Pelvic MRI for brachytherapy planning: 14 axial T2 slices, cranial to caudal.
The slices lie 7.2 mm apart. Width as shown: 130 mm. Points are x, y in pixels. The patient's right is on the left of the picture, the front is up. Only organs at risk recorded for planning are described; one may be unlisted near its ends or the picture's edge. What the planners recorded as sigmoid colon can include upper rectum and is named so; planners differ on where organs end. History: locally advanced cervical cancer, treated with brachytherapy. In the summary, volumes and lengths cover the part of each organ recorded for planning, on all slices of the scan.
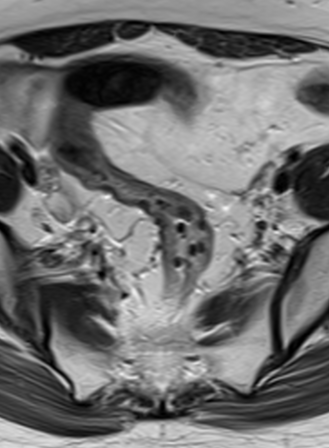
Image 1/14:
Points: upper rectum/sigmoid (185, 236). The upper rectum/sigmoid lies across the midline.
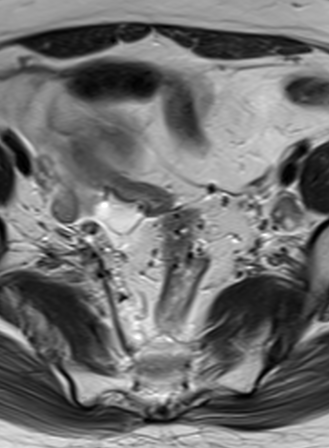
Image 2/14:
Points: upper rectum/sigmoid (187, 256). The upper rectum/sigmoid lies across the midline.
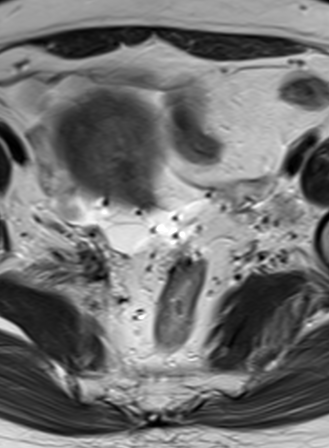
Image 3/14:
Points: upper rectum/sigmoid (185, 279). The upper rectum/sigmoid lies to the patient's left of the midline.
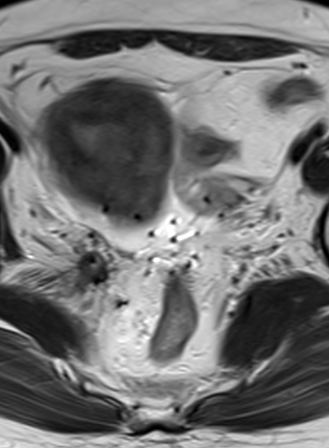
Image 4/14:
Points: upper rectum/sigmoid (178, 323). The upper rectum/sigmoid is seen to the patient's left of the midline.
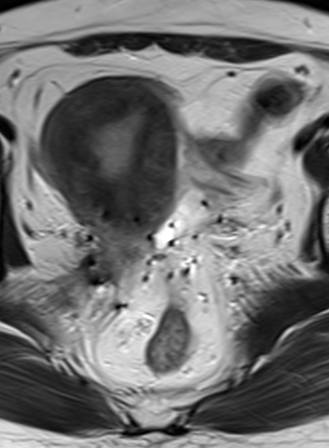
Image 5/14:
Points: rectum (163, 350).
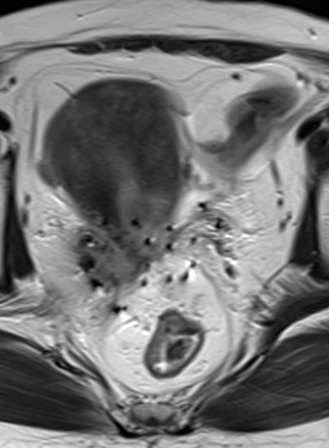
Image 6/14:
Points: rectum (178, 339). The rectum is 24 x 26 mm in width and depth here.
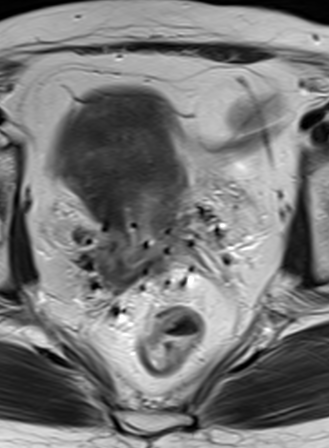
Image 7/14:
Points: rectum (165, 341).
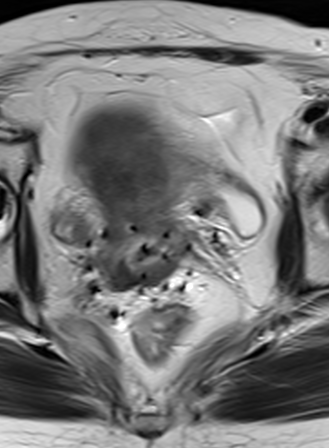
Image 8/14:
Points: urinary bladder (part 1) (67, 225), urinary bladder (part 2) (243, 211), rectum (151, 330). A gap of 34 mm separates the urinary bladder from the rectum on this image. The urinary bladder appears as two separate parts on this slice.
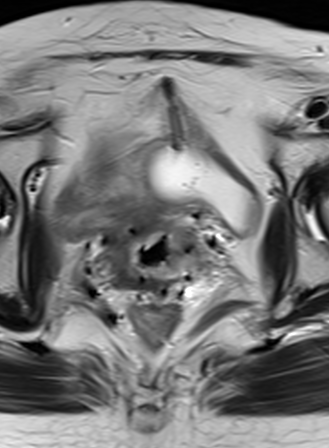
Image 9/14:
Points: urinary bladder (160, 154), rectum (153, 321).
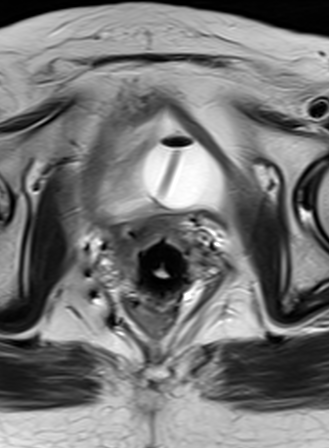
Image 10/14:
Points: urinary bladder (153, 158), rectum (154, 323). The urinary bladder measures 59 x 51 mm (width x depth). The urinary bladder and the rectum lie 29 mm apart at their closest.
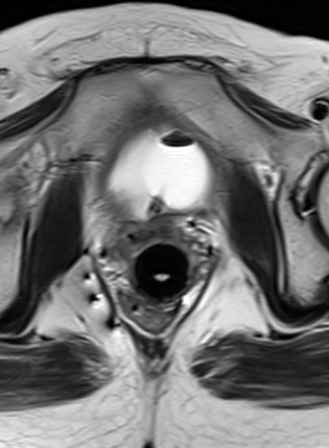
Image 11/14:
Points: urinary bladder (160, 163), rectum (156, 318).
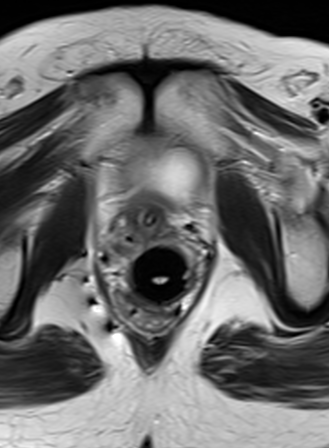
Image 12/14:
Points: urinary bladder (174, 174), rectum (147, 319). The urinary bladder is 31 x 25 mm in width and depth on this image. The rectum is 28 x 16 mm in width and depth here.
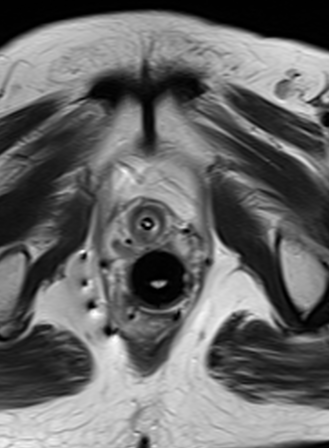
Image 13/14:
Points: urinary bladder (178, 185), rectum (149, 325). The urinary bladder is 36 x 25 mm in width and depth on this image. The rectum is 26 x 16 mm in width and depth here.
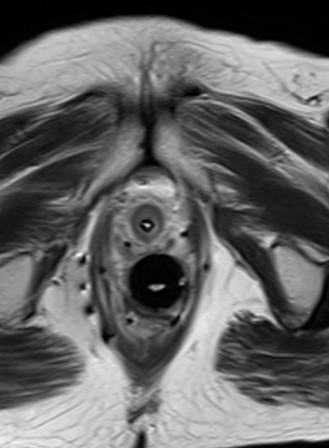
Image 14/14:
Points: urinary bladder (151, 178). The urinary bladder measures 21 x 15 mm (width x depth).
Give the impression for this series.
- Urinary bladder, as recorded: about 62 mL, 5.0 cm tall.
- Rectum, recorded part: about 19 mL over 6.5 cm.
- Upper rectum/sigmoid, recorded part: about 25 mL over 2.9 cm in height.
- The rectum is deepest on image 7 (27 mm front to back).